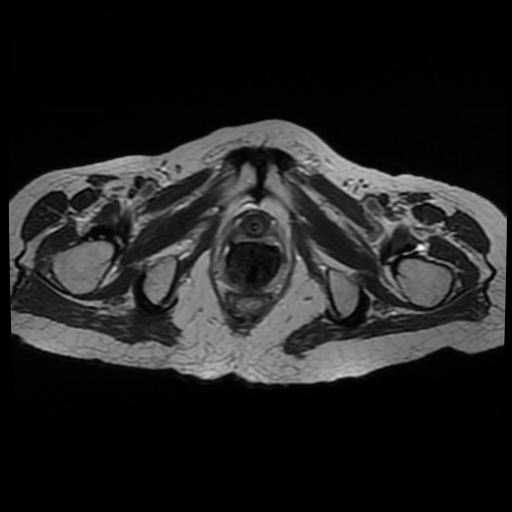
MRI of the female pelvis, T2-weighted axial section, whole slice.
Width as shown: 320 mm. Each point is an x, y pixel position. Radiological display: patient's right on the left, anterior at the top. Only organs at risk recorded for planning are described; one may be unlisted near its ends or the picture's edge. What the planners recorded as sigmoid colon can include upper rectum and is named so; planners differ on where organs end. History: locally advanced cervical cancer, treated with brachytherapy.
The slice passes about 3 cm caudal to the center of the femoral heads. Organs at risk on this slice: the rectum. The rectum is 31 x 17 mm in width and depth here.
Structures:
- Rectum: (247, 307)